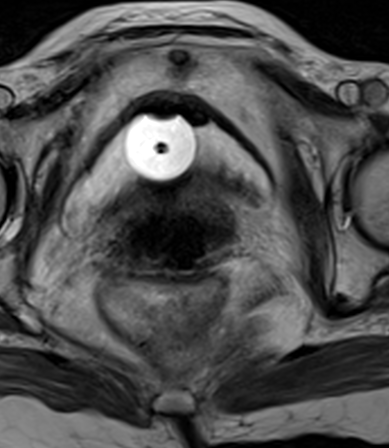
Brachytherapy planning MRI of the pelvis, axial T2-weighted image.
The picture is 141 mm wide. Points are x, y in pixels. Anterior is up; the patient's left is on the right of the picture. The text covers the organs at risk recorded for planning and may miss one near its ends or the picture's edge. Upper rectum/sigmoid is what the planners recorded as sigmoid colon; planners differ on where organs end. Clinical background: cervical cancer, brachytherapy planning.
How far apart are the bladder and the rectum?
A gap of 16 mm separates the bladder from the rectum on this image.
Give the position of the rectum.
(154, 312).
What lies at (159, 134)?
Bladder.
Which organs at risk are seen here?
Organs at risk on this image: the bladder and the rectum.
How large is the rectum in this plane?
The rectum is 46 x 27 mm in width and depth here.